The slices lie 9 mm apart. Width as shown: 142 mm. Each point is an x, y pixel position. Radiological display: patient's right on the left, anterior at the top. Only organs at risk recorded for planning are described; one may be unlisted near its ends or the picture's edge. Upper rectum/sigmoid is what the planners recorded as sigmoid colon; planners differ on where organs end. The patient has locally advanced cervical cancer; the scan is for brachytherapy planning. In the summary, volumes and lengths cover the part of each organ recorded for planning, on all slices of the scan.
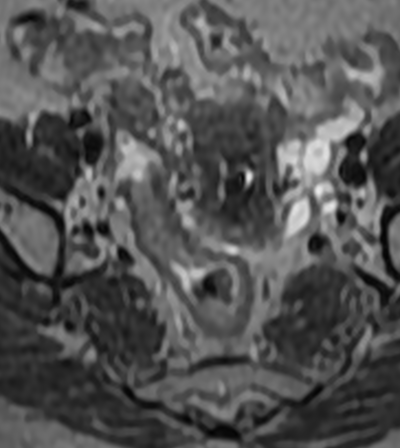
Pelvic MRI for brachytherapy planning: 10 axial T2 slices, superior to inferior.
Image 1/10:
Points: upper rectum/sigmoid colon (216, 288).
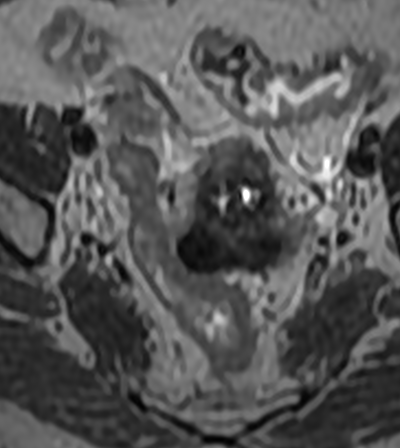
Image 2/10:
Points: upper rectum/sigmoid colon (227, 339).
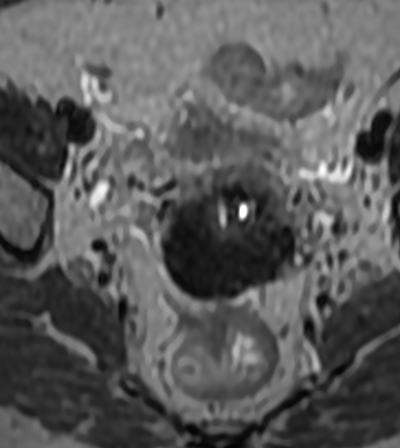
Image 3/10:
Points: urinary bladder (187, 126), rectum (223, 352).
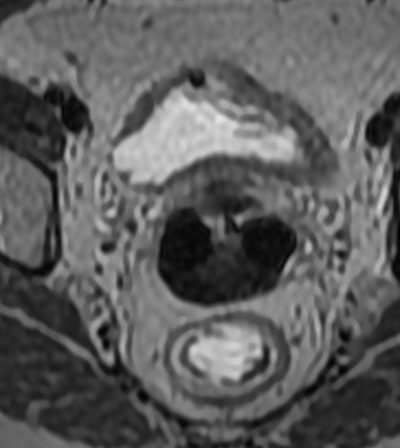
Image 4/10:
Points: urinary bladder (207, 110), rectum (227, 359). The rectum measures 4.4 x 3.2 cm (width x depth).
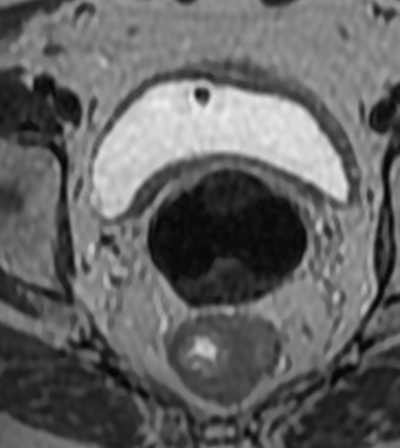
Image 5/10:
Points: urinary bladder (209, 106), rectum (218, 357). The rectum measures 3.9 x 3.3 cm (width x depth).
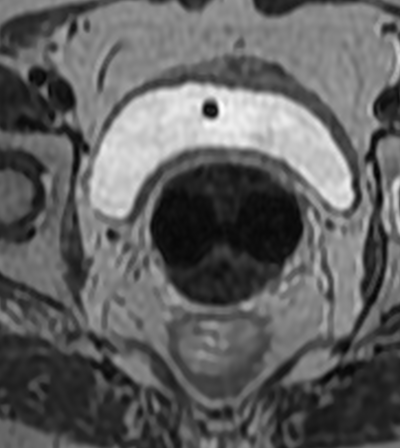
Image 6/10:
Points: urinary bladder (216, 104), rectum (218, 352). The urinary bladder measures 9.7 x 5.7 cm (width x depth).
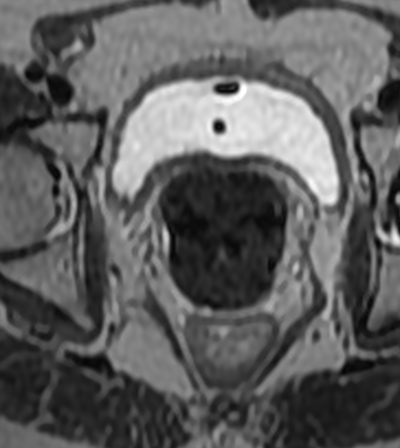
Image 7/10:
Points: urinary bladder (225, 108), rectum (227, 350). The urinary bladder measures 8.6 x 5.3 cm (width x depth). The urinary bladder and the rectum lie 43 mm apart at their closest.
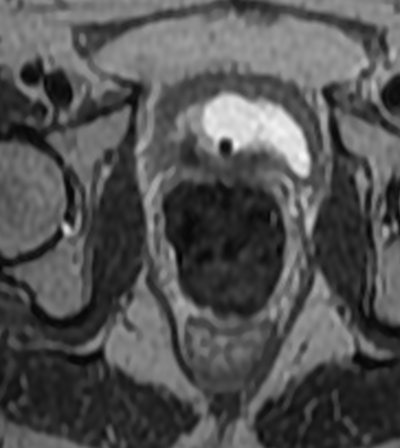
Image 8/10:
Points: urinary bladder (209, 119), rectum (223, 359).
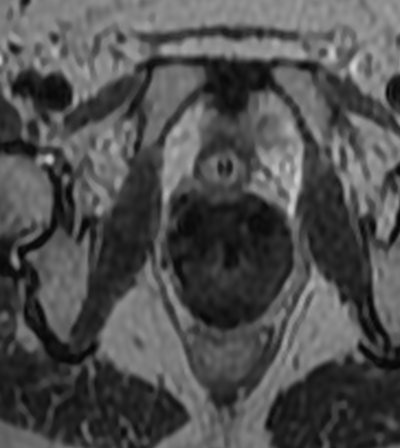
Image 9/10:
Points: rectum (229, 363).
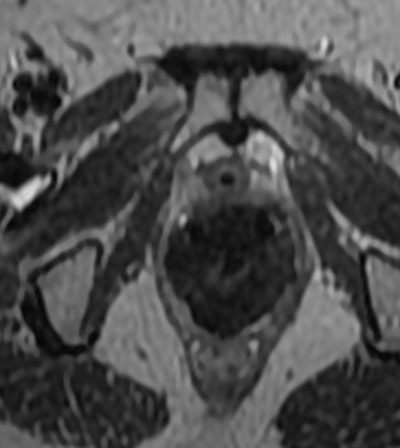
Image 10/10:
Points: rectum (223, 368). The rectum is 2.7 x 2.0 cm in width and depth here.
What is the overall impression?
- The urinary bladder takes up about 131 mL and is 5.2 cm tall as recorded.
- Rectum, recorded part: about 50 mL over 6.8 cm.
- Upper rectum/sigmoid colon, recorded part: about 30 mL over 1.9 cm in height.
- The rectum is deepest on image 3 (33 mm front to back).